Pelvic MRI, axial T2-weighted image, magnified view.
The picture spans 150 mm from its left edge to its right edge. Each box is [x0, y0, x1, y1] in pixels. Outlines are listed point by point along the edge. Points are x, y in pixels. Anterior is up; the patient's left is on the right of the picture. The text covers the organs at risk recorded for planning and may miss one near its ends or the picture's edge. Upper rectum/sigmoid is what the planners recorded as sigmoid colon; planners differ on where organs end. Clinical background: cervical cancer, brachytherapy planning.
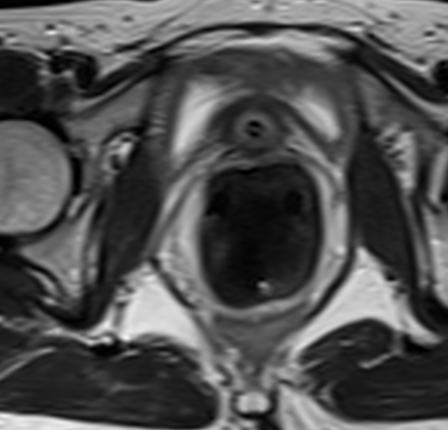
The urinary bladder measures 58 x 35 mm (width x depth). The rectum measures 29 x 22 mm (width x depth). A gap of 52 mm separates the urinary bladder from the rectum on this image.
The urinary bladder lies at outline 214,63 264,63 310,75 332,94 341,134 325,140 291,106 254,97 233,106 177,165 171,137 180,94.
The rectum occupies outline 288,310 298,310 301,319 270,350 254,372 245,372 242,347 217,329 217,319 227,316 233,322 267,322.